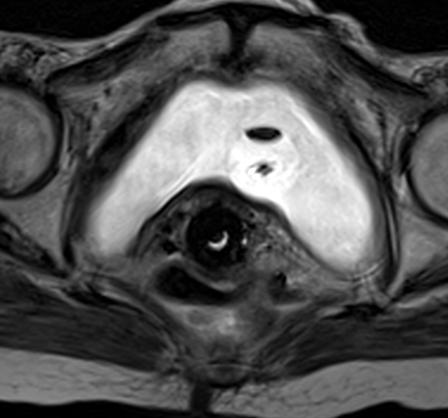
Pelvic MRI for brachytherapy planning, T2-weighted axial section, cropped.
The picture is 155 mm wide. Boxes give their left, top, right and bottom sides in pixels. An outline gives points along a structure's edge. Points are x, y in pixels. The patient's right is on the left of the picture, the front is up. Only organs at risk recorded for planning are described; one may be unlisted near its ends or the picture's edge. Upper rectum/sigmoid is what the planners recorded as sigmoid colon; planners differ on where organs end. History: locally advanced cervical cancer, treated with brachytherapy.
This slice includes the urinary bladder and the rectum. The urinary bladder measures 10.6 x 7.0 cm (width x depth). The urinary bladder and the rectum lie 7 mm apart at their closest.
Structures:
- Urinary bladder: box left=78, top=73, right=385, bottom=273
- Rectum: box left=147, top=256, right=307, bottom=347